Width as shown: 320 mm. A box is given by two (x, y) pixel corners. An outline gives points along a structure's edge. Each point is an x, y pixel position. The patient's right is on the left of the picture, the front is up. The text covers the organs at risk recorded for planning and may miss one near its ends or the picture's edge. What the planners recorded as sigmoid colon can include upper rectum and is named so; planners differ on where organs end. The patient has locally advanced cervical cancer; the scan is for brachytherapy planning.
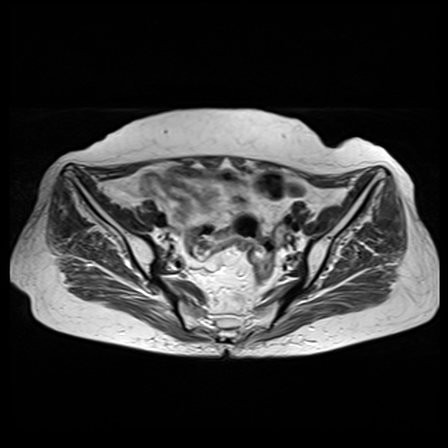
Pelvic MRI for brachytherapy planning, axial T2 slice, whole slice.
Level: about 5.5 cm above the center of the femoral heads. Organs at risk on this slice: the upper rectum/sigmoid colon. The upper rectum/sigmoid colon lies across the midline.
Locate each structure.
The upper rectum/sigmoid colon lies at box (183, 213)-(276, 279).